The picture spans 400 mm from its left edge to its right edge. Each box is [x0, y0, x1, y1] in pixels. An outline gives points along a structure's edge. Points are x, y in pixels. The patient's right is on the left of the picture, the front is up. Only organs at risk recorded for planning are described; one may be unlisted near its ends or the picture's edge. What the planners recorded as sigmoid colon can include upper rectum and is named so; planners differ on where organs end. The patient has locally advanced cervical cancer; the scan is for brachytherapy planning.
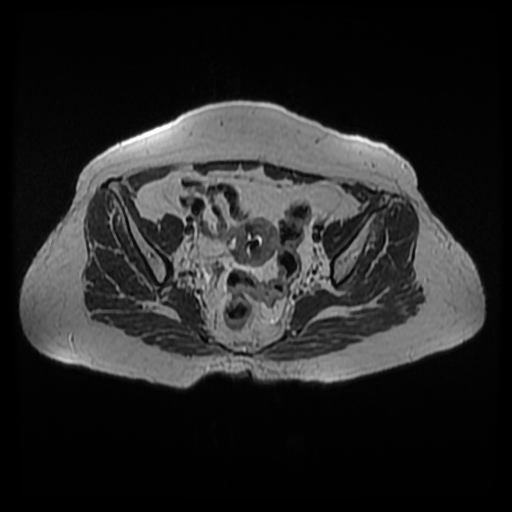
Pelvic MRI, axial T2 slice, whole slice.
The slice passes about 4.5 cm above the center of the femoral heads. Organs at risk on this image: the upper rectum/sigmoid. The upper rectum/sigmoid lies across the midline.
The upper rectum/sigmoid occupies outline 297,201 310,203 312,217 298,246 300,264 290,289 271,304 254,299 245,327 231,328 225,320 229,270 233,266 246,269 261,281 278,276 281,267 281,212.